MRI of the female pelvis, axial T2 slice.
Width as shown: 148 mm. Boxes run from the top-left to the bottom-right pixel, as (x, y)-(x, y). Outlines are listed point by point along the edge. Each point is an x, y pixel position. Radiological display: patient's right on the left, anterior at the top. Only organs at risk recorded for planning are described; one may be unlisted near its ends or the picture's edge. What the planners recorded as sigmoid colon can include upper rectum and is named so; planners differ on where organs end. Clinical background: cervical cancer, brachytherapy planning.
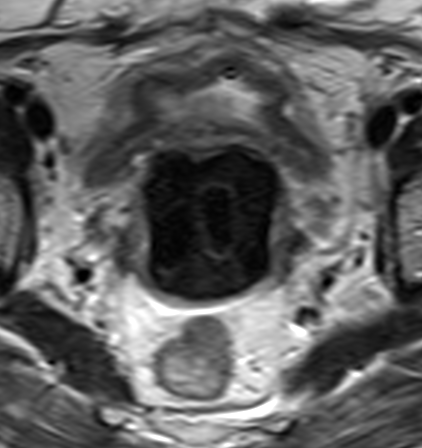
The rectum measures 2.8 x 2.9 cm (width x depth).
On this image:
- Bladder: box (82, 44)-(325, 187)
- Rectum: box (153, 314)-(231, 396)